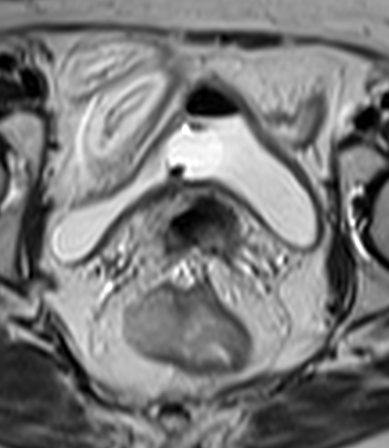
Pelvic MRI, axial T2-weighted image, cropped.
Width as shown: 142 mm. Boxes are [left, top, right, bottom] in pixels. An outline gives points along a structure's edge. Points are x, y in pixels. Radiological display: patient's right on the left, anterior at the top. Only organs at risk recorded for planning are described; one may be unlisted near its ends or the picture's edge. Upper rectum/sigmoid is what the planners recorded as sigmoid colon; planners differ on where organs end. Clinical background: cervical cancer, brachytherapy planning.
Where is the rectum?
Box [122, 284, 247, 372].
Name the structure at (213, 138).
Bladder.
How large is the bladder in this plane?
The bladder measures 10.0 x 6.7 cm (width x depth).
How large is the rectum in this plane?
The rectum is 4.6 x 3.3 cm in width and depth here.
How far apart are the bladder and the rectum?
The bladder and the rectum lie 25 mm apart at their closest.